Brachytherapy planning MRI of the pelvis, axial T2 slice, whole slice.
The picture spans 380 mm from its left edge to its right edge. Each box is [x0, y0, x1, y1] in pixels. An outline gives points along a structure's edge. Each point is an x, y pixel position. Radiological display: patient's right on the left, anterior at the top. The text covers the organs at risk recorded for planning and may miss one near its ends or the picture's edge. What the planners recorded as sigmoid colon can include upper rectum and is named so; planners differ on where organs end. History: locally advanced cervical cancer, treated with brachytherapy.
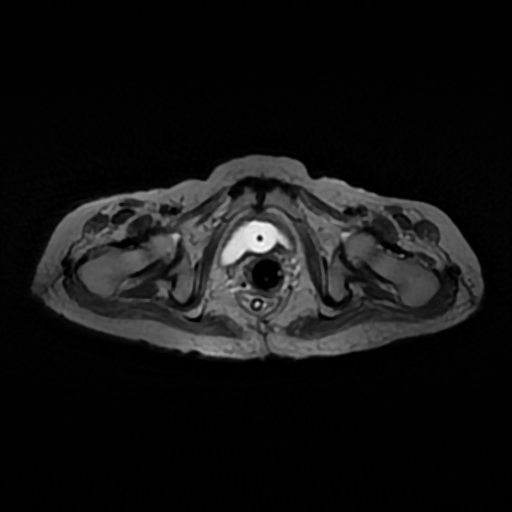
The slice passes about 2 cm below the center of the femoral heads. Organs at risk on this image: the bladder and the rectum. The bladder is 5.5 x 3.6 cm in width and depth on this image.
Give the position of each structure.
The bladder is seen at outline 254,217 275,219 284,225 291,235 292,249 278,244 262,253 248,253 229,265 221,264 222,250 236,226 241,220.
The rectum occupies outline 239,290 262,293 268,296 278,296 281,300 269,315 260,318 253,315 242,305 236,294.